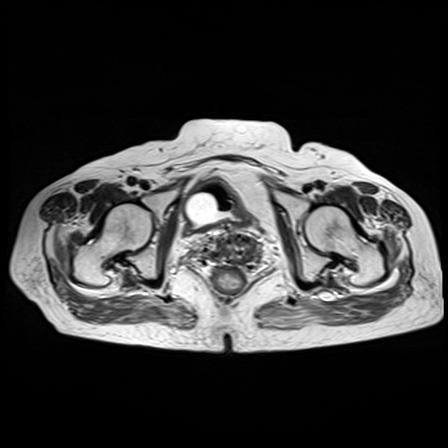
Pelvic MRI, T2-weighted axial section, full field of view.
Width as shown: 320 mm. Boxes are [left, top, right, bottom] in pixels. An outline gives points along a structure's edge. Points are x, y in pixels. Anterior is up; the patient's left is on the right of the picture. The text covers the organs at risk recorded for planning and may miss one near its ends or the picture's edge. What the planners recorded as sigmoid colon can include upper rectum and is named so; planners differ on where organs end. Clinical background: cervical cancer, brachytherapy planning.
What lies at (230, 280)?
Rectum.
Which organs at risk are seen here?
Organs at risk on this image: the bladder and the rectum.
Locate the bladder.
Outline 214,177 241,199 252,223 249,226 216,223 185,237 182,234 186,223 182,212 184,199 199,182.
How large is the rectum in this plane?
The rectum is 24 x 21 mm in width and depth here.
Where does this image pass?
The slice passes about 1 cm caudal to the center of the femoral heads.